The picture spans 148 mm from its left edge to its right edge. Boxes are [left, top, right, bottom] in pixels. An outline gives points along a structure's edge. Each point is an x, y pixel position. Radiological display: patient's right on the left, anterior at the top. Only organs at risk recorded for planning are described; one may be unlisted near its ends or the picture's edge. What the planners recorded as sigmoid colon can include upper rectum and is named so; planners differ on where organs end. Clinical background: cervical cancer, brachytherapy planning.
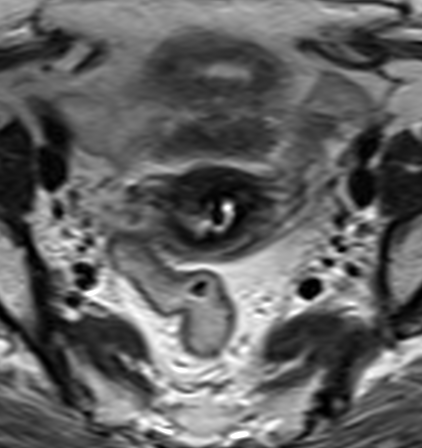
MRI of the female pelvis, T2-weighted axial section.
This slice cuts the urinary bladder in two places.
[{"name": "urinary bladder (part 1)", "at": "outline 177,33 251,42 274,57 283,69 283,89 277,101 177,104 130,92 130,77 142,71 157,48"}, {"name": "urinary bladder (part 2)", "at": "outline 218,113 268,118 274,127 271,148 262,154 221,154 180,163 157,163 151,160 142,145 145,136 163,121 195,121"}, {"name": "upper rectum/sigmoid", "at": "outline 121,233 145,236 177,271 207,271 218,280 230,307 230,342 224,351 198,356 180,345 180,312 165,312 151,304 116,262 113,242"}]